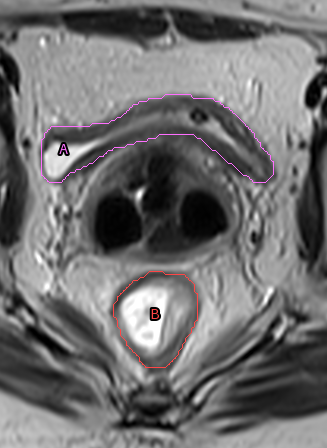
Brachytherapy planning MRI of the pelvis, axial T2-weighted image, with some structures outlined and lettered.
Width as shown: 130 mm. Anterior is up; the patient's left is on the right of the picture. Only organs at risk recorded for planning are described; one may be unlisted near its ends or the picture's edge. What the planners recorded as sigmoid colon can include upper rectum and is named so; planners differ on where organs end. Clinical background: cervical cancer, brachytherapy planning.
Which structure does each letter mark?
A: bladder
B: rectum
The bladder measures 92 x 35 mm (width x depth). The rectum is 34 x 39 mm in width and depth here.